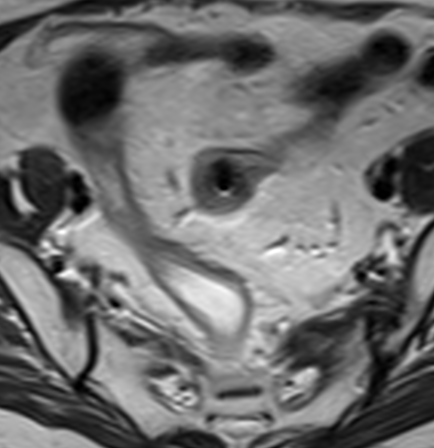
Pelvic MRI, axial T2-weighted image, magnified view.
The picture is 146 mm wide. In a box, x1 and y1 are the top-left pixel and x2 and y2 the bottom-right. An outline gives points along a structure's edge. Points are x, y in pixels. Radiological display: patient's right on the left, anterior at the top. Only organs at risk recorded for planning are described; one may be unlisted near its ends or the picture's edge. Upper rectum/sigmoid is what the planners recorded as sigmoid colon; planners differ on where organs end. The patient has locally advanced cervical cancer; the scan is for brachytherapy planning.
The upper rectum/sigmoid lies to the patient's right of the midline.
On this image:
- Upper rectum/sigmoid: outline 84,50 109,50 121,62 118,127 139,210 170,241 225,268 247,290 247,324 231,348 219,348 124,250 53,121 56,75